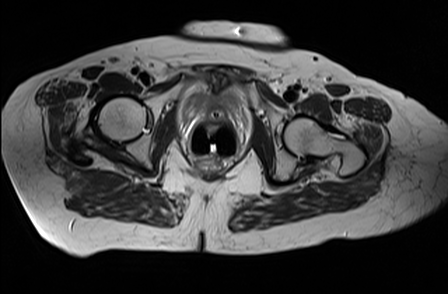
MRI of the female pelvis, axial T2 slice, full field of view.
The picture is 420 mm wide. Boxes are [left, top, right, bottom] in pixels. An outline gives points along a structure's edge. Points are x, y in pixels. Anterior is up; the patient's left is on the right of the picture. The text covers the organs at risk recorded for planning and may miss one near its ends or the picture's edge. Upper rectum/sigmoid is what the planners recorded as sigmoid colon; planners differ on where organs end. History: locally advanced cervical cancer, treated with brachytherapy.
Level: about 1 cm below the center of the femoral heads. Organs at risk on this image: the rectum and the right femoral head. The rectum is 2.6 x 1.3 cm in width and depth here.
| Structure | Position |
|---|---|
| rectum | box [195, 160, 222, 173] |
| right femoral head | box [99, 98, 142, 138] |